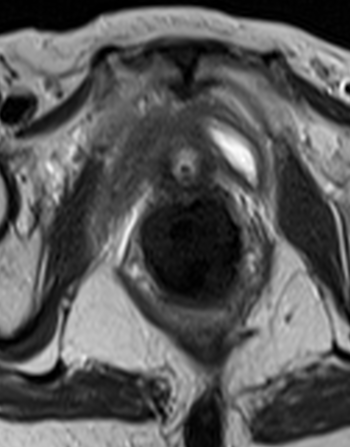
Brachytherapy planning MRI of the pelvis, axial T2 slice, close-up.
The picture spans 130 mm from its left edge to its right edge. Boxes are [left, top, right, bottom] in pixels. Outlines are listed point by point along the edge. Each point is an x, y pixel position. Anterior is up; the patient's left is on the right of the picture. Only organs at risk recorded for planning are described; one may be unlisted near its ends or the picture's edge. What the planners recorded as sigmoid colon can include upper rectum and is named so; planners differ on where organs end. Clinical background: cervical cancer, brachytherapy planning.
This slice includes the urinary bladder and the rectum. The urinary bladder measures 2.5 x 3.2 cm (width x depth).
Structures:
- Urinary bladder: outline 207,104 232,115 260,148 260,179 251,187 246,187 232,174 221,154 196,126 196,121
- Rectum: outline 165,302 174,302 185,313 201,313 204,310 215,310 224,304 229,304 235,310 235,315 218,329 212,329 210,332 193,332 179,327 160,310